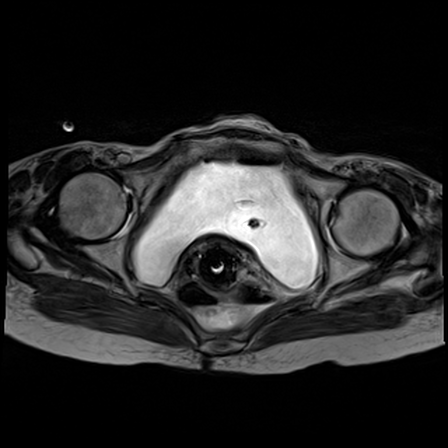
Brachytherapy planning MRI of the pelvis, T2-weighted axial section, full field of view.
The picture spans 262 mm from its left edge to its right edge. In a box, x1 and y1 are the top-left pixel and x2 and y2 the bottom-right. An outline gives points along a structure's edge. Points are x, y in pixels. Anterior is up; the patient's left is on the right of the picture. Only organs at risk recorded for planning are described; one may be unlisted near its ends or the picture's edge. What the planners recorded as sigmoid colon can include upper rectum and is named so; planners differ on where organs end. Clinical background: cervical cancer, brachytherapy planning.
The slice passes near the widest part of the femoral heads. Organs at risk on this slice: the urinary bladder, the rectum and both femoral heads. The rectum measures 55 x 31 mm (width x depth). The urinary bladder and the rectum lie 8 mm apart at their closest.
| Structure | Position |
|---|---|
| urinary bladder | box x1=125 y1=144 x2=318 y2=289 |
| rectum | box x1=179 y1=280 x2=272 y2=332 |
| right femoral head | box x1=62 y1=171 x2=129 y2=238 |
| left femoral head | box x1=333 y1=189 x2=398 y2=252 |